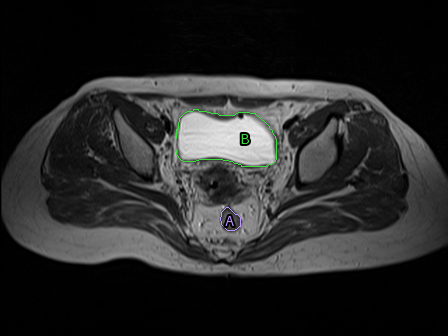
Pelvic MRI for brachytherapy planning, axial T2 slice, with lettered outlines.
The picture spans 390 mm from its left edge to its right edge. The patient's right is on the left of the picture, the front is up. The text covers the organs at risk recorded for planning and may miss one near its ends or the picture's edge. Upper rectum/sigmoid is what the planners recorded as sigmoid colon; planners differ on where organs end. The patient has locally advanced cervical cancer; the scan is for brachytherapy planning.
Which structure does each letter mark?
A: rectum
B: urinary bladder
This image is taken about 3.5 cm above the center of the femoral heads.